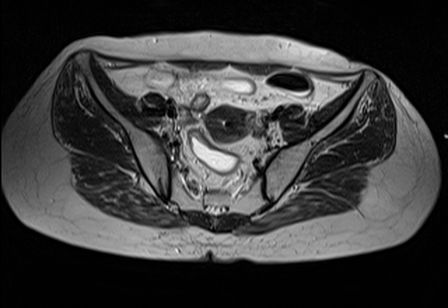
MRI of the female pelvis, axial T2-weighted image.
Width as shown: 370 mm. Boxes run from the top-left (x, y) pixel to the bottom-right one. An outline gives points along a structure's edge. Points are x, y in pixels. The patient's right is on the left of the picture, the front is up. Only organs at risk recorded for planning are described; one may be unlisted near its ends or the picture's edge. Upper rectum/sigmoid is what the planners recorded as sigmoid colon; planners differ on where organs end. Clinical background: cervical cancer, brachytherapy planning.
Level: about 7 cm cranial to the center of the femoral heads. This slice includes the upper rectum/sigmoid.
Positions:
- Upper rectum/sigmoid: outline 191,129 198,129 213,146 238,157 238,164 231,172 216,172 193,153 188,142 188,132